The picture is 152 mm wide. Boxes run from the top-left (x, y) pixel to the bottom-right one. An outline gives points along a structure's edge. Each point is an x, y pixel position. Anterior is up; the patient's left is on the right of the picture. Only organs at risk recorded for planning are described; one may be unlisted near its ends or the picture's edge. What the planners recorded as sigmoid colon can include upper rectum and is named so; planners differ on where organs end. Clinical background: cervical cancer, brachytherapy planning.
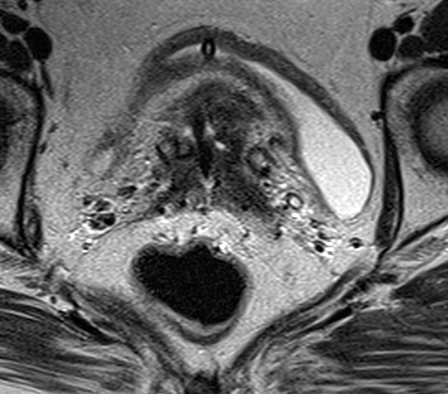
Pelvic MRI, axial T2 slice, close-up.
The rectum measures 42 x 34 mm (width x depth).
The urinary bladder lies at outline 194,26 230,30 267,48 337,102 370,166 372,192 359,219 330,216 298,162 295,122 278,98 230,74 201,72 170,89 149,107 114,173 89,175 91,157 122,116 140,68 164,41.
The rectum lies at box (129, 239) to (251, 339).